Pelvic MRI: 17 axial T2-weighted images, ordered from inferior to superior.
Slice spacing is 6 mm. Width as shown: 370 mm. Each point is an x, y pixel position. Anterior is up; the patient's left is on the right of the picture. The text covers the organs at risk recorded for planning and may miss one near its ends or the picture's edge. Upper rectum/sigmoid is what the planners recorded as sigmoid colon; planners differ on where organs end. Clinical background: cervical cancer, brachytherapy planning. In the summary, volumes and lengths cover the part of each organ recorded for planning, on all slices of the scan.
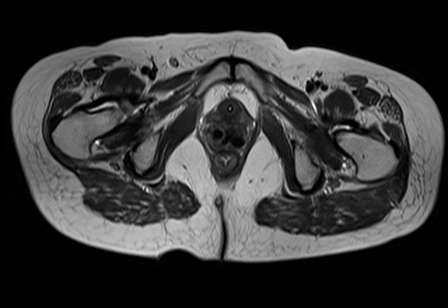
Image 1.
This image is taken about 2 cm below the center of the femoral heads. Points: rectum (224, 158). The rectum is 16 x 12 mm in width and depth here.
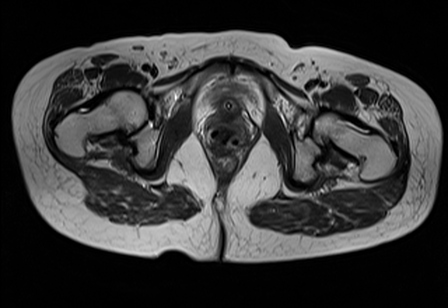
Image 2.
This image is taken about 1.5 cm caudal to the center of the femoral heads. Points: rectum (226, 163).
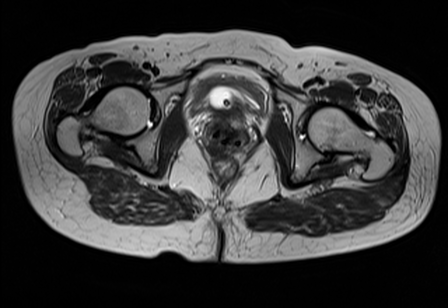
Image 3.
Level: about 1 cm below the center of the femoral heads. Points: bladder (223, 91), rectum (226, 168). The bladder and the rectum lie 39 mm apart at their closest.
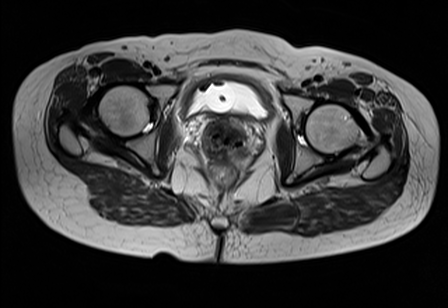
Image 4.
Level: near the widest part of the femoral heads. Points: bladder (240, 95), rectum (224, 175), right femoral head (123, 109), left femoral head (331, 129). The bladder measures 80 x 38 mm (width x depth).
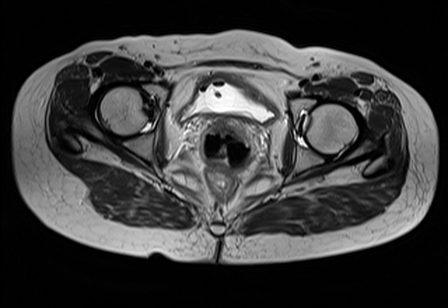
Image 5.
Level: near the center of the femoral heads. Points: bladder (217, 93), rectum (221, 185), right femoral head (121, 109), left femoral head (332, 128).
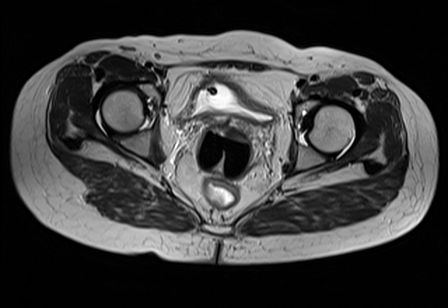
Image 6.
The slice passes about 1 cm above the center of the femoral heads. Points: bladder (216, 93), rectum (214, 189), right femoral head (122, 111), left femoral head (333, 128). The rectum is 29 x 25 mm in width and depth here.
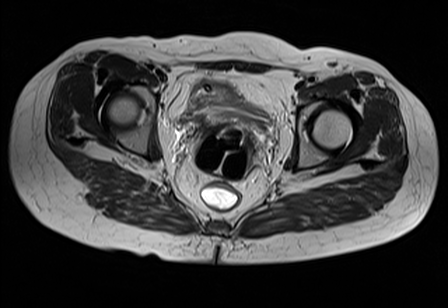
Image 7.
The slice passes about 1.5 cm above the center of the femoral heads. Points: bladder (207, 100), rectum (221, 196), right femoral head (123, 111), left femoral head (332, 128). The bladder is 74 x 36 mm in width and depth on this image.
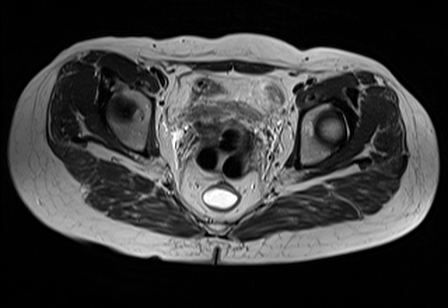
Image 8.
Level: about 2 cm cranial to the center of the femoral heads. Points: bladder (part 1) (237, 108), bladder (part 2) (202, 87), rectum (227, 198), left femoral head (331, 129). The rectum measures 31 x 25 mm (width x depth). This slice cuts the bladder in two places.
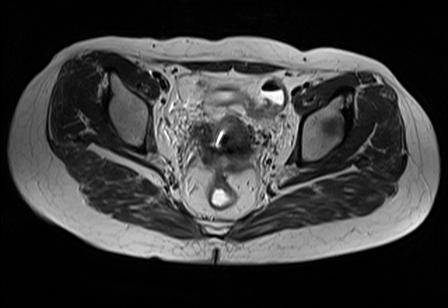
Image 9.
This image is taken about 2.5 cm above the center of the femoral heads. Points: bladder (200, 83), rectum (220, 189). The bladder measures 6 x 6 mm (width x depth). The rectum measures 22 x 30 mm (width x depth).
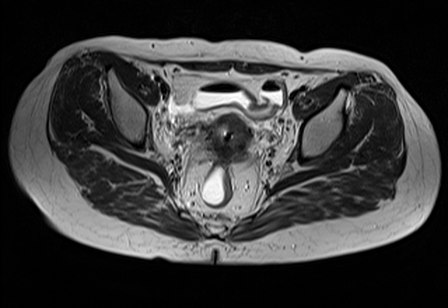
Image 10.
The slice passes about 3.5 cm cranial to the center of the femoral heads. Points: rectum (216, 195).
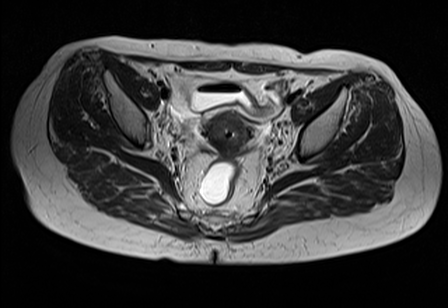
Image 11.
Level: about 4 cm cranial to the center of the femoral heads. Points: rectum (216, 188).
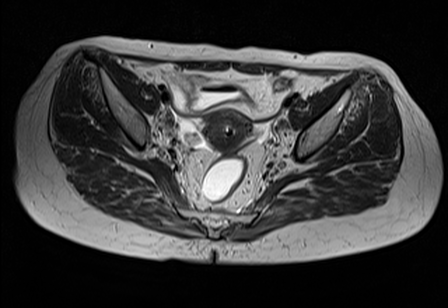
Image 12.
This image is taken about 4.5 cm above the center of the femoral heads. Points: rectum (224, 177).
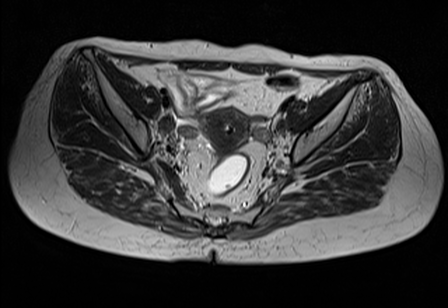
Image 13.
This image is taken about 5 cm cranial to the center of the femoral heads. Points: rectum (233, 168).
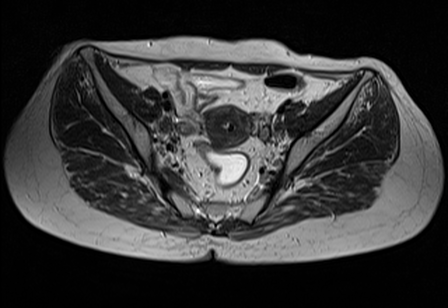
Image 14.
Level: about 5.5 cm cranial to the center of the femoral heads. Points: upper rectum/sigmoid (230, 168). The upper rectum/sigmoid is seen across the midline.
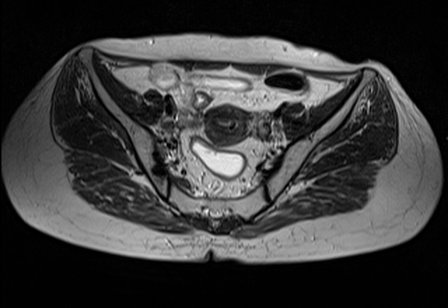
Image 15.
The slice passes about 6.5 cm above the center of the femoral heads. Points: upper rectum/sigmoid (228, 165). The upper rectum/sigmoid lies across the midline.
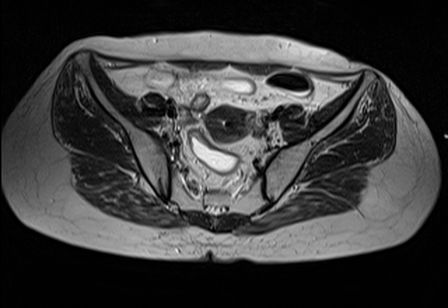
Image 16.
Level: about 7 cm cranial to the center of the femoral heads. Points: upper rectum/sigmoid (223, 163).
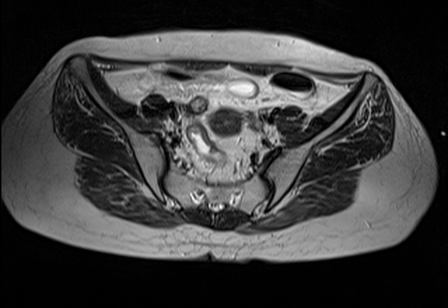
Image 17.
Level: about 7.5 cm above the center of the femoral heads. Points: upper rectum/sigmoid (203, 146). The upper rectum/sigmoid is seen to the patient's right of the midline.
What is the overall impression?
The bladder takes up about 64 mL and is 4.2 cm tall as recorded. Rectum, recorded part: about 43 mL over 7.8 cm. The recorded part of the upper rectum/sigmoid is 3.0 cm tall, about 21 mL. The rectum is deepest on image 10 (39 mm front to back). The femoral heads are widest near image 4.